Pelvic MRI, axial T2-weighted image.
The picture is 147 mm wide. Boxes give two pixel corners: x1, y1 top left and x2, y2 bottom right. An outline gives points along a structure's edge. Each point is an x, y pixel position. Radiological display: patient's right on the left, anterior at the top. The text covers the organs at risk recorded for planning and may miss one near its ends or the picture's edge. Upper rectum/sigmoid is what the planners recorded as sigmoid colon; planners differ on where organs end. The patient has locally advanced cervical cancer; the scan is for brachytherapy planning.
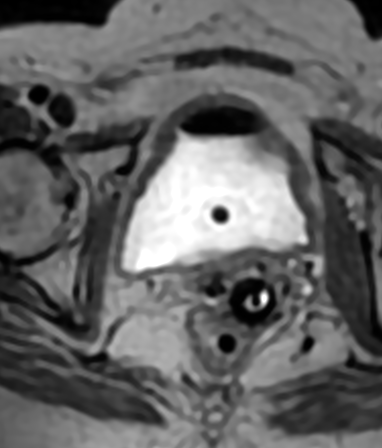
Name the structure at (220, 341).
Rectum.
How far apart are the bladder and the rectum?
A gap of 13 mm separates the urinary bladder from the rectum on this image.
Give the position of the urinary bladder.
Outline 198,94 247,96 290,141 308,165 316,243 280,255 253,249 204,269 127,273 117,263 117,251 155,137.
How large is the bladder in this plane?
The urinary bladder is 7.7 x 7.0 cm in width and depth on this image.
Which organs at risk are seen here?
This slice includes the urinary bladder and the rectum.